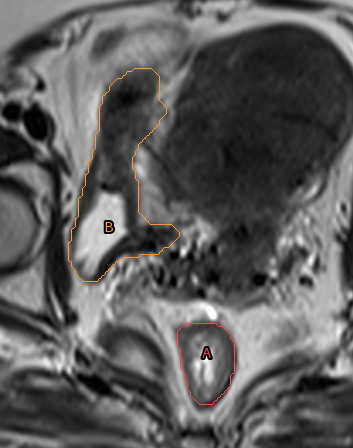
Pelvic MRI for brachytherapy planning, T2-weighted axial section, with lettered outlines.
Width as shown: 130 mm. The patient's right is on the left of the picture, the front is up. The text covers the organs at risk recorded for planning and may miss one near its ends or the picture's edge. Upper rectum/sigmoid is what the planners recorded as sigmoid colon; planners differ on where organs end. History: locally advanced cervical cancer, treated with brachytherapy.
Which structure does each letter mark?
A: rectum
B: bladder